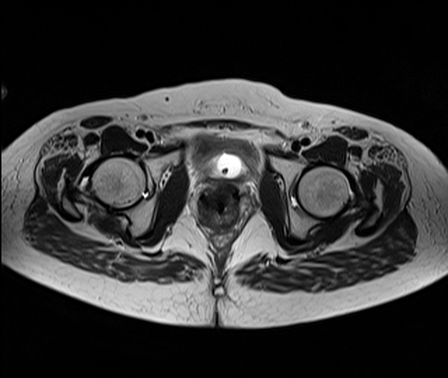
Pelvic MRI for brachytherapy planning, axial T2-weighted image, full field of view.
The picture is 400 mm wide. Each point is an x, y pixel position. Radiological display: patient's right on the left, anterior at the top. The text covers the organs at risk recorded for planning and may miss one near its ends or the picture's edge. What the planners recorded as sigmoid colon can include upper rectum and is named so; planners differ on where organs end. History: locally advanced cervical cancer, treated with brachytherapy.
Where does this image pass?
Level: near the widest part of the femoral heads.
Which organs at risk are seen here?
This slice includes the bladder, the rectum and both femoral heads.
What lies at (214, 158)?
Bladder.
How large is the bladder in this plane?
The bladder measures 60 x 41 mm (width x depth).
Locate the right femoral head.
(118, 181).
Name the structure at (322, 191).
Left femoral head.